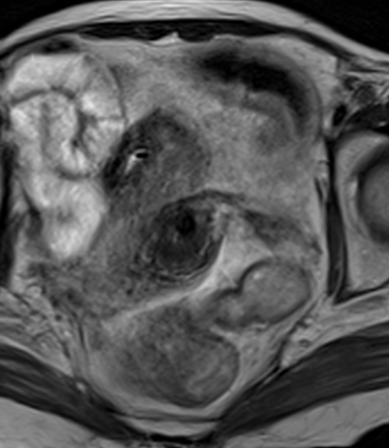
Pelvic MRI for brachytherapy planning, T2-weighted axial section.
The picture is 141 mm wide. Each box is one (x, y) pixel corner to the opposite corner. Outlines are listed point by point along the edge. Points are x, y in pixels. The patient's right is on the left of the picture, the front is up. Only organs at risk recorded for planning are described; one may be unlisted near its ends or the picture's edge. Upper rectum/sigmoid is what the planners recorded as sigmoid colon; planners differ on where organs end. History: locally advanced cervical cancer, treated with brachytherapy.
Organs at risk on this slice: the bladder and the upper rectum/sigmoid colon. The upper rectum/sigmoid colon lies across the midline.
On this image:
- Bladder: outline 138,122 145,122 150,127 150,150 145,163 136,181 127,190 113,190 104,183 104,172 116,161 125,134
- Upper rectum/sigmoid colon: outline 269,260 287,260 303,267 307,292 296,305 274,319 244,323 206,319 199,325 235,348 235,375 224,393 199,402 183,402 104,377 102,357 134,316 224,292 247,271